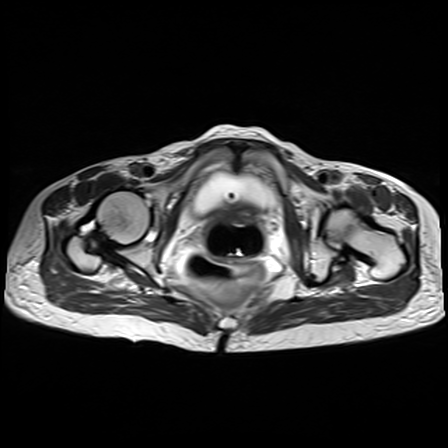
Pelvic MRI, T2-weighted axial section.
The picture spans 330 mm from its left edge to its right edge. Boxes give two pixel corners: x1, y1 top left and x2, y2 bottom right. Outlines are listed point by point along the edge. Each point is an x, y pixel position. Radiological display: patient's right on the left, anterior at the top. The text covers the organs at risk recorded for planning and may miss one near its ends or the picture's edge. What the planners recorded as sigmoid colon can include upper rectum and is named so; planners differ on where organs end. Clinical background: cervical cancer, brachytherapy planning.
The slice passes about 1 cm caudal to the center of the femoral heads. This slice includes the bladder, the rectum and the right femoral head. The rectum is 61 x 41 mm in width and depth here. A gap of 23 mm separates the bladder from the rectum on this image.
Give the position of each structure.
The bladder lies at box x1=192 y1=168 x2=268 y2=220.
Rectum: box x1=182 y1=251 x2=264 y2=306.
The right femoral head is seen at box x1=95 y1=190 x2=150 y2=244.